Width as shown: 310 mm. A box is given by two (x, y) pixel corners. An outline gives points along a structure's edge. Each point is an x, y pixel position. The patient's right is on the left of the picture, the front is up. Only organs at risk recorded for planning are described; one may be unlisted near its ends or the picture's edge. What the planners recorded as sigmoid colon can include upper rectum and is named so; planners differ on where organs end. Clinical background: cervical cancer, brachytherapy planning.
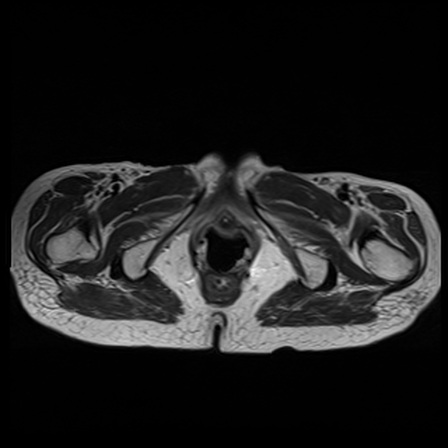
Brachytherapy planning MRI of the pelvis, axial T2 slice, whole slice.
The slice passes about 4.5 cm below the center of the femoral heads. Organs at risk on this slice: the rectum. The rectum measures 24 x 21 mm (width x depth).
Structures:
- Rectum: box (204, 272)-(238, 301)